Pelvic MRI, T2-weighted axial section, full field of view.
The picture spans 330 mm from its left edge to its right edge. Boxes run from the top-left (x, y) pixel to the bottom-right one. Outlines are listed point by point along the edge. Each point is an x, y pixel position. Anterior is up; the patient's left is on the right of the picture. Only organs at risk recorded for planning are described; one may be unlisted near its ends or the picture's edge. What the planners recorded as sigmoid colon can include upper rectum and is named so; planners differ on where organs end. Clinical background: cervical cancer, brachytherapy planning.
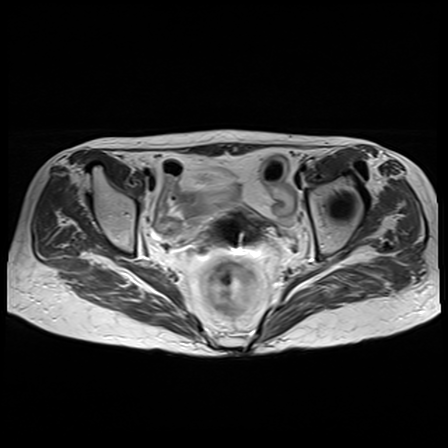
The slice passes about 3 cm above the center of the femoral heads. Organs at risk on this slice: the rectum. The rectum is 4.1 x 4.2 cm in width and depth here.
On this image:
- Rectum: outline 224,261 234,261 249,269 255,280 252,301 235,317 223,312 200,290 206,273